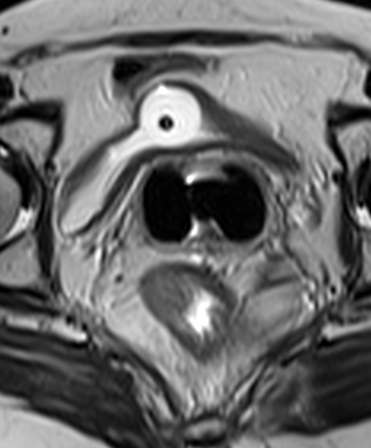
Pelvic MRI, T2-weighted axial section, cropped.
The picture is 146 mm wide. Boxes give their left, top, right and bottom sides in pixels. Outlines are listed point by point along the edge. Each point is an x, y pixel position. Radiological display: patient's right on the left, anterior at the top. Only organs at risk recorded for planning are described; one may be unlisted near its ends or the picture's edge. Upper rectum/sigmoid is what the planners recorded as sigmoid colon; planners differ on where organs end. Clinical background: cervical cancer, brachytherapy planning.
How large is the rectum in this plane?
The rectum measures 41 x 41 mm (width x depth).
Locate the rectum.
Outline (173, 259) (214, 262) (240, 291) (233, 332) (208, 361) (198, 361) (138, 297) (144, 272).
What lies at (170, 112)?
Bladder.
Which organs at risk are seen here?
This slice includes the bladder and the rectum.
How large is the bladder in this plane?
The bladder is 96 x 70 mm in width and depth on this image.